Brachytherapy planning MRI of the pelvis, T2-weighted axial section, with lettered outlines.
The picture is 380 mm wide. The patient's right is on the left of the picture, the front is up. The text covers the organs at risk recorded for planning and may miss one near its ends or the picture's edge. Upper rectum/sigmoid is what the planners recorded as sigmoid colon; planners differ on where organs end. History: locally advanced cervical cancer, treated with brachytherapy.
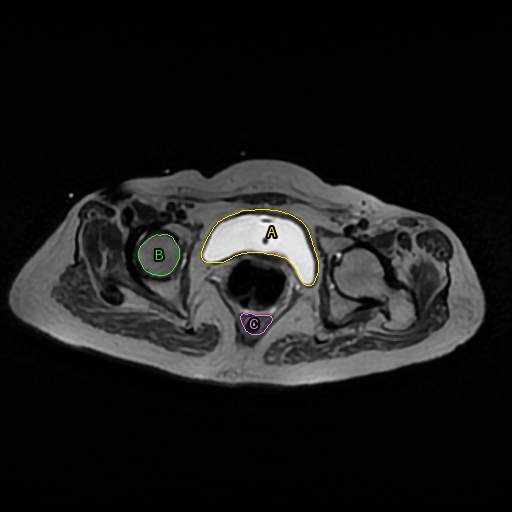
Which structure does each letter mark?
A: urinary bladder
B: right femoral head
C: rectum
Level: near the widest part of the femoral heads. The urinary bladder measures 8.8 x 5.7 cm (width x depth).